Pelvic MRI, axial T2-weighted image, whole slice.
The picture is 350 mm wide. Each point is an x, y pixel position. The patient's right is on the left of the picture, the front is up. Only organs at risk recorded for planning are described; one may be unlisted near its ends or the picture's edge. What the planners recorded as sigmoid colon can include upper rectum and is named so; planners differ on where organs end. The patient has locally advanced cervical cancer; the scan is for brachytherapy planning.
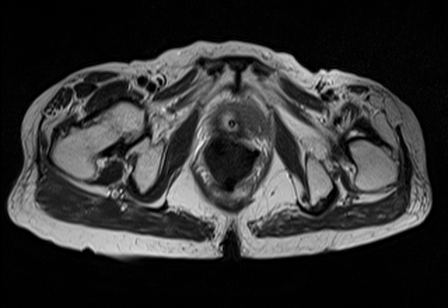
Level: about 2 cm below the center of the femoral heads. Organs at risk on this image: the bladder and the rectum. The bladder is 39 x 24 mm in width and depth on this image.
The bladder lies at (244, 119).
Rectum: (224, 199).